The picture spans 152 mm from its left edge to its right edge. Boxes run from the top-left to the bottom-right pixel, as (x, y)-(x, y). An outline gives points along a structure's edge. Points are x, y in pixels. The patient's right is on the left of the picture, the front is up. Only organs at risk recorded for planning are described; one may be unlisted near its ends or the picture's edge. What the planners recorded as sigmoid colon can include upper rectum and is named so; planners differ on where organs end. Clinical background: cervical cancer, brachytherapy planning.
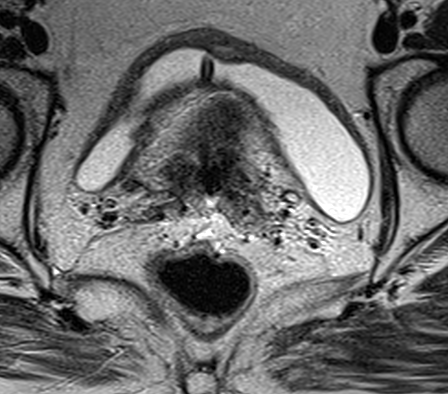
Brachytherapy planning MRI of the pelvis, axial T2 slice, magnified view.
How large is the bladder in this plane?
The urinary bladder measures 102 x 67 mm (width x depth).
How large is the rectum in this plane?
The rectum is 39 x 34 mm in width and depth here.
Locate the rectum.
Outline (199, 240) (219, 241) (243, 252) (256, 282) (252, 302) (208, 339) (190, 330) (144, 273) (153, 254).
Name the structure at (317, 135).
Urinary bladder.
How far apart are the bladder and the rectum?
The urinary bladder and the rectum lie 28 mm apart at their closest.